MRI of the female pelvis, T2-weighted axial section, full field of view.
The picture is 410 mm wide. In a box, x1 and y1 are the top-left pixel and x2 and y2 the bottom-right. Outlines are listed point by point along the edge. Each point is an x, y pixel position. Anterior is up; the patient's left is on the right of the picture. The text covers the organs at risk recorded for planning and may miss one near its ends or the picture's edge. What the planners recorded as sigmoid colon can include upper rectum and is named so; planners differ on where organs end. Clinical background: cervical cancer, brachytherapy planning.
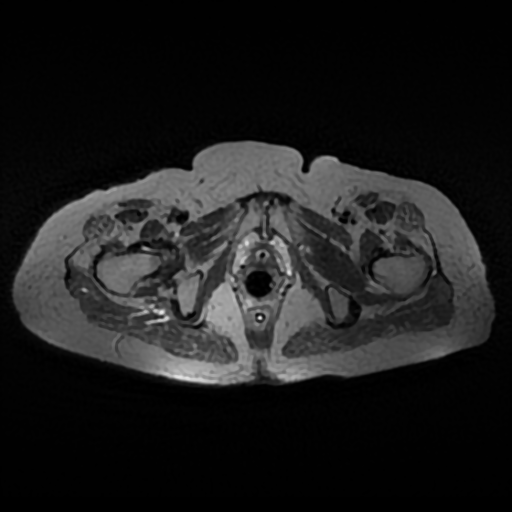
This image is taken about 2.5 cm caudal to the center of the femoral heads. This slice includes the rectum. The rectum is 18 x 20 mm in width and depth here.
The rectum lies at box x1=248 y1=306 x2=270 y2=330.